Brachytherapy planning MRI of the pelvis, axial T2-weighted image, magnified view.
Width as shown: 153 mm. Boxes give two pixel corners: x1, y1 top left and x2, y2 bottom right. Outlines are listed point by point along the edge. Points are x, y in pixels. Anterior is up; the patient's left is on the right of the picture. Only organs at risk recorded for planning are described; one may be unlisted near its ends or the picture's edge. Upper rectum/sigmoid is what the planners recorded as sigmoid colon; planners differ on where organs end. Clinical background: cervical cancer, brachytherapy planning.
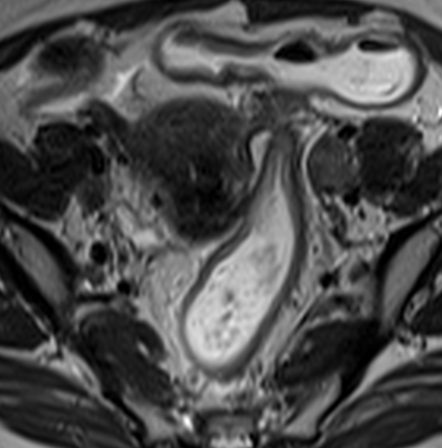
The upper rectum/sigmoid is seen across the midline.
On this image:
- Upper rectum/sigmoid: outline 282,127 295,134 295,156 304,165 298,282 282,317 241,371 203,371 178,345 178,314 210,257 247,216